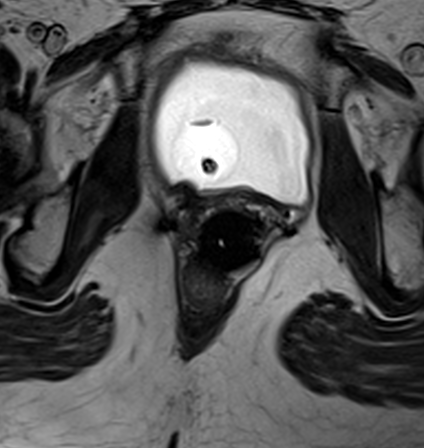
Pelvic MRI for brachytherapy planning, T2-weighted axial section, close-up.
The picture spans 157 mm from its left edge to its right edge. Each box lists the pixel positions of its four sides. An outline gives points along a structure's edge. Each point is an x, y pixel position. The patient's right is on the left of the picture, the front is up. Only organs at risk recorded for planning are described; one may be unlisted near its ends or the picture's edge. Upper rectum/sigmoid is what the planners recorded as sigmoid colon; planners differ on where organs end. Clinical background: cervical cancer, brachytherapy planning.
The urinary bladder is 6.1 x 5.7 cm in width and depth on this image.
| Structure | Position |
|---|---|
| urinary bladder | outline (204, 49) (222, 58) (252, 58) (297, 85) (312, 142) (303, 199) (272, 202) (241, 188) (202, 193) (162, 180) (149, 140) (151, 98) (173, 60) |